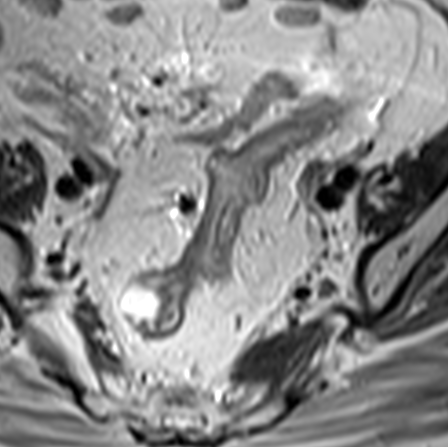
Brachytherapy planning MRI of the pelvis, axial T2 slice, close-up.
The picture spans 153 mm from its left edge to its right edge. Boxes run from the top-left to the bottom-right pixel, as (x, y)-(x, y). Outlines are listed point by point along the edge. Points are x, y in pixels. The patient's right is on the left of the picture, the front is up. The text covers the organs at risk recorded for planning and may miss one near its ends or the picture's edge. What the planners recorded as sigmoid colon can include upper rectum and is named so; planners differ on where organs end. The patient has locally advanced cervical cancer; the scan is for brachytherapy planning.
Organs at risk on this slice: the upper rectum/sigmoid colon. The upper rectum/sigmoid colon lies across the midline.
The upper rectum/sigmoid colon occupies outline (319, 100) (330, 107) (330, 114) (290, 144) (293, 147) (290, 158) (246, 217) (228, 260) (187, 286) (176, 319) (165, 333) (158, 337) (136, 333) (122, 319) (122, 297) (140, 279) (173, 268) (198, 238) (209, 213) (213, 158) (220, 151) (253, 144).